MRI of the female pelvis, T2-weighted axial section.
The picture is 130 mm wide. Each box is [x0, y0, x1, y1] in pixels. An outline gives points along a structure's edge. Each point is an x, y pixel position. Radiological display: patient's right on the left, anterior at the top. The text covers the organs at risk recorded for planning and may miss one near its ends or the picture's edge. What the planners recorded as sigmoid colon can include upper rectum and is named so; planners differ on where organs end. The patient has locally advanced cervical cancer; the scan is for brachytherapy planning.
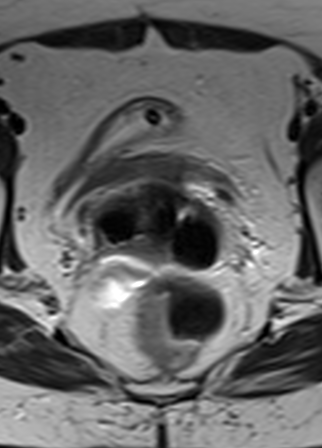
Organs at risk on this image: the bladder and the rectum. The bladder is 78 x 44 mm in width and depth on this image. The rectum measures 36 x 40 mm (width x depth).
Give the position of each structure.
The bladder occupies outline 138,96 154,96 175,104 180,109 180,125 167,135 130,143 119,156 193,156 219,169 238,185 240,196 235,201 214,188 167,177 140,177 106,188 93,188 77,180 61,193 51,188 51,180 77,156 98,127.
The rectum lies at outline 164,275 190,275 225,298 222,325 175,372 159,367 138,333 138,304.